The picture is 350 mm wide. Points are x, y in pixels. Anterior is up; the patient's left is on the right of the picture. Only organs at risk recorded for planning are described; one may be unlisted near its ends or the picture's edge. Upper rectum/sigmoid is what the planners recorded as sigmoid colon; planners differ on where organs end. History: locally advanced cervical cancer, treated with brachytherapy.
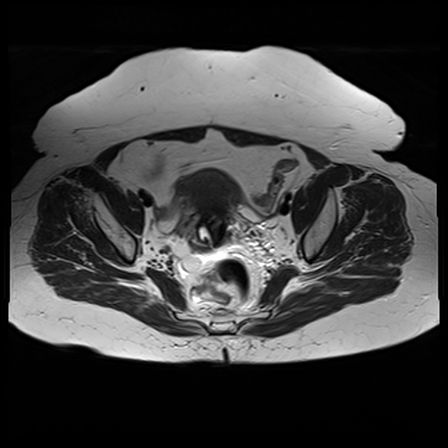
Pelvic MRI, T2-weighted axial section, full field of view.
Level: about 4.5 cm cranial to the center of the femoral heads. Organs at risk on this image: the rectum. The rectum is 46 x 44 mm in width and depth here.
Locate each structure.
The rectum is seen at (224, 287).